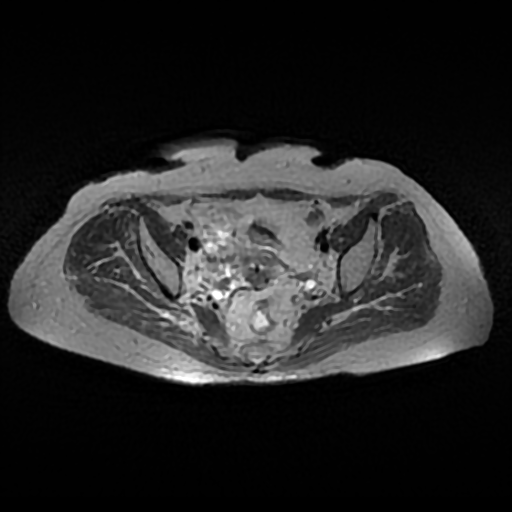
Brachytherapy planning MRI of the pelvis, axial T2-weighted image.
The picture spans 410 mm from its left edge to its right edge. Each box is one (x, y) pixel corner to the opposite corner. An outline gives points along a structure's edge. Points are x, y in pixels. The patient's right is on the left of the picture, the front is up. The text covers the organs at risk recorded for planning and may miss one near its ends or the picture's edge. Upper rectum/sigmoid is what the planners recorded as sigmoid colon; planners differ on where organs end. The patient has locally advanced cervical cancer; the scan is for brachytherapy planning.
This image is taken about 4 cm above the center of the femoral heads. The rectum measures 22 x 29 mm (width x depth).
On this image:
- Rectum: outline 257,300 265,300 269,303 270,318 274,323 273,329 262,335 252,332 247,323 252,306